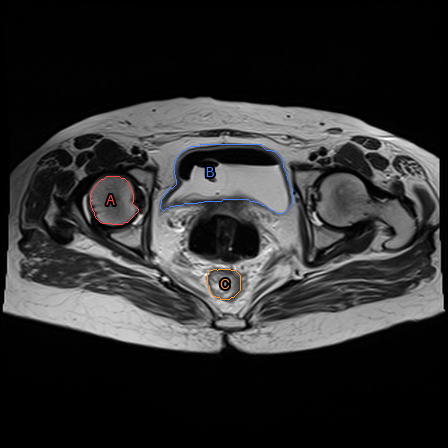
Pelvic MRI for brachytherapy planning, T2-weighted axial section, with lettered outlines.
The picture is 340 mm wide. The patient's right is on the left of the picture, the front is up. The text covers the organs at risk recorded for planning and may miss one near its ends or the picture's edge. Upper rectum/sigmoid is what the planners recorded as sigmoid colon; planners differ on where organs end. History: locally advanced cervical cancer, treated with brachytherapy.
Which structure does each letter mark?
A: right femoral head
B: bladder
C: rectum
The slice passes near the center of the femoral heads. The rectum measures 26 x 23 mm (width x depth).